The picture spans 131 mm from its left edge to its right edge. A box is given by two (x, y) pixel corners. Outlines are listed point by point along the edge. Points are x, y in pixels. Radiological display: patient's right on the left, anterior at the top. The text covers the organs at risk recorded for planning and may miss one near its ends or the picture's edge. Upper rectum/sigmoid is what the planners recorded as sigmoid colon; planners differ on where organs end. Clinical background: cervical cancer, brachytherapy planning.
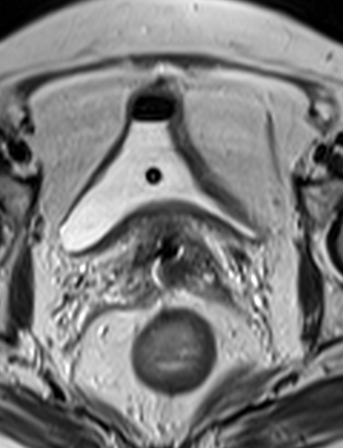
Brachytherapy planning MRI of the pelvis, axial T2-weighted image.
Organs at risk on this slice: the bladder and the rectum. The rectum measures 34 x 34 mm (width x depth). The bladder and the rectum lie 34 mm apart at their closest.
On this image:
- Bladder: outline (156, 75) (181, 84) (184, 130) (204, 173) (259, 224) (264, 239) (256, 244) (201, 207) (161, 207) (124, 218) (81, 256) (67, 253) (58, 244) (58, 227) (98, 170) (130, 98)
- Rectum: outline (161, 307) (193, 313) (216, 333) (210, 373) (181, 393) (161, 393) (133, 370) (130, 344)